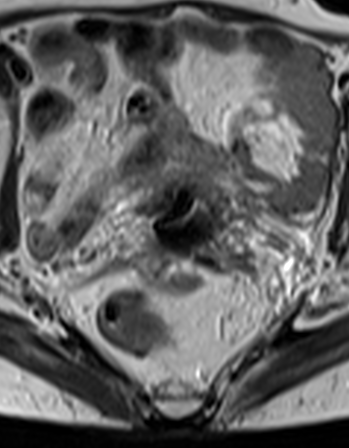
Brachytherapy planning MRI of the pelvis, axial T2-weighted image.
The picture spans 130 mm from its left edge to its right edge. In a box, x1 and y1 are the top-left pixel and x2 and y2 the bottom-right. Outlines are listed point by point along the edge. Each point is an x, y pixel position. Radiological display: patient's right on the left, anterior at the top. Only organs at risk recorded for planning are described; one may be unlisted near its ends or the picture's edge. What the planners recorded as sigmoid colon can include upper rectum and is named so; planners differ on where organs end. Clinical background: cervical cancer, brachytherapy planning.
The urinary bladder and the rectum lie 61 mm apart at their closest.
The urinary bladder occupies outline 136,92 142,92 157,107 142,124 130,124 124,118 124,101.
The rectum lies at outline 124,289 139,289 145,295 142,307 174,327 177,342 171,348 160,348 151,356 130,356 98,330 101,304 113,292.